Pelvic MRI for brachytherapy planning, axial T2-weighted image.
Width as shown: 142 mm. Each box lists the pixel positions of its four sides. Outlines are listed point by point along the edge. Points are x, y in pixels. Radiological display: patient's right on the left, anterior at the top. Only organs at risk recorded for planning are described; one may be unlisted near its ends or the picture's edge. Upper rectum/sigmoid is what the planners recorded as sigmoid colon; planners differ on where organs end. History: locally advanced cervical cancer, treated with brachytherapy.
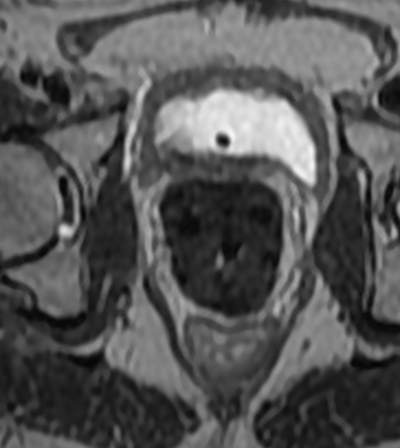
Organs at risk on this slice: the bladder and the rectum. The rectum measures 34 x 25 mm (width x depth).
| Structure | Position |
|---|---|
| bladder | box left=132, top=66, right=329, bottom=192 |
| rectum | box left=182, top=314, right=278, bottom=384 |